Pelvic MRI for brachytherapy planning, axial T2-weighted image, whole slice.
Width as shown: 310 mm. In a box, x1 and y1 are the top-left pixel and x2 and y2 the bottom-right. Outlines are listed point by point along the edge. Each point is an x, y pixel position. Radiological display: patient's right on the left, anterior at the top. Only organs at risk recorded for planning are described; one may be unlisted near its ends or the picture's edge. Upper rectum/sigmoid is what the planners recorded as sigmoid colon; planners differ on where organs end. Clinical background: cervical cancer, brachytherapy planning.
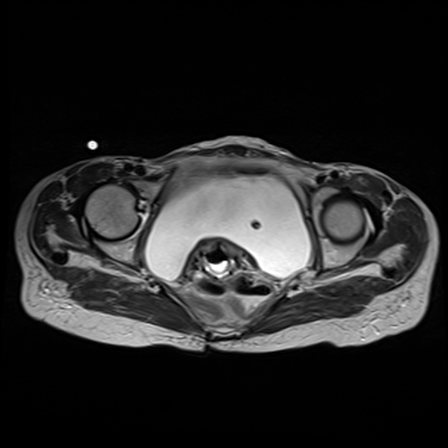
This image is taken about 1 cm cranial to the center of the femoral heads. The bladder measures 118 x 74 mm (width x depth). The upper rectum/sigmoid colon lies across the midline. The upper rectum/sigmoid colon lies 6 mm from the bladder.
Bladder: outline 266,174 287,182 300,199 312,240 311,265 277,277 262,270 251,254 234,242 220,237 205,237 188,255 179,275 163,279 153,273 144,255 146,241 156,217 174,192 189,182 216,175.
The upper rectum/sigmoid colon is seen at outline 202,277 210,277 219,283 241,277 258,279 268,283 272,293 256,311 244,318 212,318 188,298 189,286.
The right femoral head lies at outline 109,184 126,188 136,203 137,227 122,237 102,237 86,220 88,196 95,188.
The left femoral head is seen at outline 338,199 350,200 363,212 359,231 353,237 345,240 332,237 324,227 324,217 329,206.